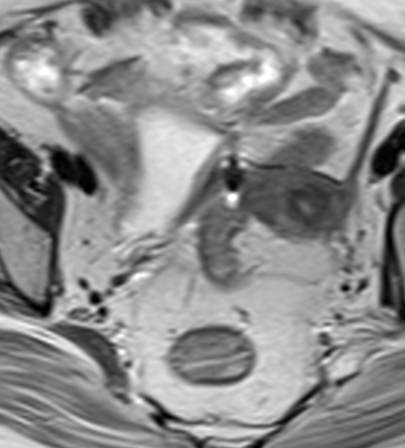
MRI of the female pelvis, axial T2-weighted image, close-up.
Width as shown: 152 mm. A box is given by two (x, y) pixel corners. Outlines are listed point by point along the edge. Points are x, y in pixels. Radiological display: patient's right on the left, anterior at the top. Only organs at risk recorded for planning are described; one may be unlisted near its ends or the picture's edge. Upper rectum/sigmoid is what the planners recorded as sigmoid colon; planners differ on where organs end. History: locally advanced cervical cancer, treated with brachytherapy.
The bladder is 38 x 55 mm in width and depth on this image. The rectum is 33 x 22 mm in width and depth here. The upper rectum/sigmoid colon comes within 9 mm of the bladder.
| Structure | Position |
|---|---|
| bladder | outline (143, 100) (207, 123) (216, 132) (216, 140) (167, 222) (146, 236) (123, 242) (117, 236) (117, 216) (135, 178) (132, 114) |
| rectum | outline (193, 329) (231, 329) (234, 332) (245, 332) (254, 356) (254, 370) (245, 379) (228, 385) (219, 382) (199, 382) (196, 379) (178, 379) (172, 376) (170, 370) (170, 344) (172, 338) |
| upper rectum/sigmoid colon | outline (315, 126) (324, 129) (327, 135) (324, 146) (263, 193) (225, 245) (222, 274) (216, 277) (207, 274) (204, 268) (204, 213) (210, 202) (222, 190) (251, 172) (271, 152) |